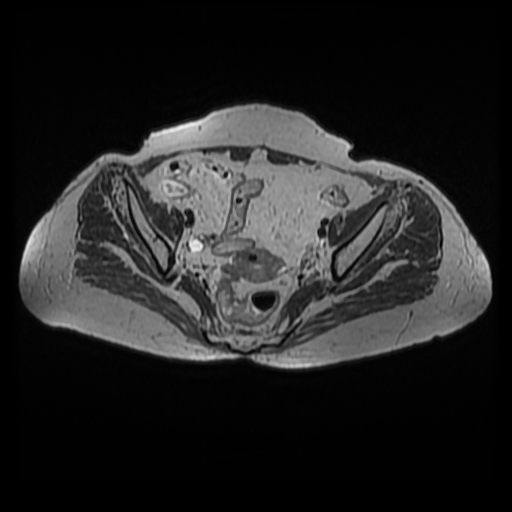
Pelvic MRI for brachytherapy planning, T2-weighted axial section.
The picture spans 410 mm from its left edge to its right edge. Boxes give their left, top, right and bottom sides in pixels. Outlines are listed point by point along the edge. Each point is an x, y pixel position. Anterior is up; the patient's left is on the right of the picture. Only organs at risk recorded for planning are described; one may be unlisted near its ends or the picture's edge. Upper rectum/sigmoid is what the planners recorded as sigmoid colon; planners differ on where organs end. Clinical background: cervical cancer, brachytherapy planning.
Level: about 4.5 cm above the center of the femoral heads. The upper rectum/sigmoid colon lies across the midline.
The upper rectum/sigmoid colon is seen at outline (223, 279) (230, 280) (231, 285) (243, 297) (248, 297) (261, 288) (277, 288) (281, 293) (277, 310) (263, 324) (239, 323) (227, 320) (221, 311) (217, 291) (217, 286).